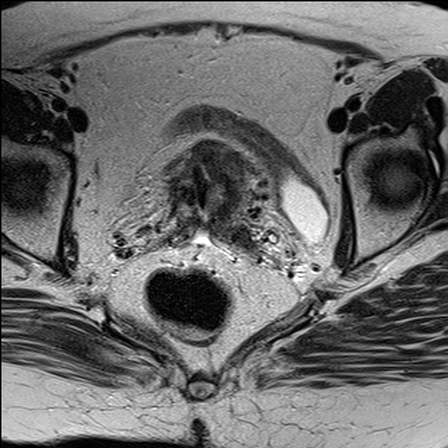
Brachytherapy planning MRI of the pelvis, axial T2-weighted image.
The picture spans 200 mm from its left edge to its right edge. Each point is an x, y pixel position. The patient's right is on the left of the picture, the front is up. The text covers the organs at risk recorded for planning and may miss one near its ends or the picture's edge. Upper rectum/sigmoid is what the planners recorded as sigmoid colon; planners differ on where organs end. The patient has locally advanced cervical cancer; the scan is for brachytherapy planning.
The slice passes about 1.5 cm above the center of the femoral heads. A gap of 40 mm separates the urinary bladder from the rectum on this image.
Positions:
- Urinary bladder: (303, 203)
- Rectum: (195, 305)
- Left femoral head: (398, 177)